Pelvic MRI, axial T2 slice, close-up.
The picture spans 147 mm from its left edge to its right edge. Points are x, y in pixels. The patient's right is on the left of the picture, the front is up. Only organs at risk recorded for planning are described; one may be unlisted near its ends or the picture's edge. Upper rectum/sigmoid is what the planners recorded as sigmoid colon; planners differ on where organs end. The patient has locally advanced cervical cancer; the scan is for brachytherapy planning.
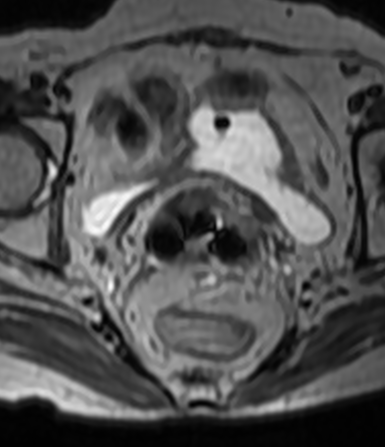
The bladder measures 97 x 67 mm (width x depth). The bladder and the rectum lie 36 mm apart at their closest.
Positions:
- Bladder: (229, 129)
- Rectum: (205, 335)